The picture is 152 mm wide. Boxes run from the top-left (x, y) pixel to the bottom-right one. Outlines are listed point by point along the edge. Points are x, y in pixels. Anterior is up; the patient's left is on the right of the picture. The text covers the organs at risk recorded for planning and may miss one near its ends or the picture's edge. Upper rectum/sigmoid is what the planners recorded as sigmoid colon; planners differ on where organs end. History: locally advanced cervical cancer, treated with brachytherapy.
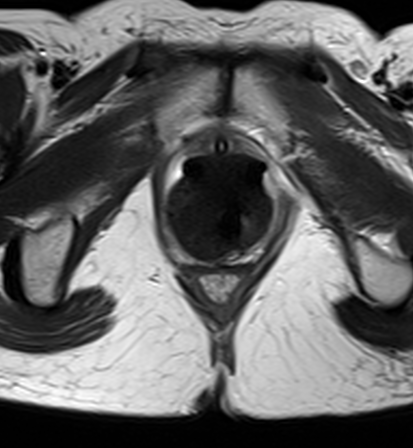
Pelvic MRI, axial T2 slice.
The rectum is 1.8 x 1.3 cm in width and depth here.
The rectum lies at outline 199,271 236,271 243,275 243,282 225,303 210,303 197,288 195,277.